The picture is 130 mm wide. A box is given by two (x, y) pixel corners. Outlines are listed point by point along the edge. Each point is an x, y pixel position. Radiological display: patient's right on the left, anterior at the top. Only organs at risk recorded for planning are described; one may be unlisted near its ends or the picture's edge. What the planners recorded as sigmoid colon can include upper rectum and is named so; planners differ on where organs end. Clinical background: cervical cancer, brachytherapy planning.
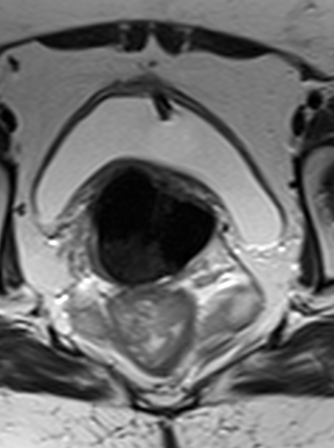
Pelvic MRI for brachytherapy planning, axial T2 slice, magnified view.
This slice includes the bladder and the rectum. The bladder is 98 x 67 mm in width and depth on this image. The rectum measures 33 x 33 mm (width x depth).
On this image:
- Bladder: outline (147, 74) (215, 116) (240, 144) (285, 212) (282, 229) (271, 240) (251, 243) (209, 186) (184, 170) (147, 158) (105, 161) (85, 178) (51, 229) (40, 229) (35, 184) (57, 133) (82, 102) (116, 77)
- Rectum: outline (130, 288) (181, 293) (192, 304) (186, 341) (178, 358) (164, 369) (147, 369) (136, 363) (116, 330) (111, 307) (116, 296)